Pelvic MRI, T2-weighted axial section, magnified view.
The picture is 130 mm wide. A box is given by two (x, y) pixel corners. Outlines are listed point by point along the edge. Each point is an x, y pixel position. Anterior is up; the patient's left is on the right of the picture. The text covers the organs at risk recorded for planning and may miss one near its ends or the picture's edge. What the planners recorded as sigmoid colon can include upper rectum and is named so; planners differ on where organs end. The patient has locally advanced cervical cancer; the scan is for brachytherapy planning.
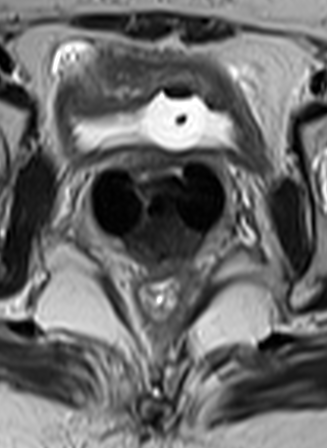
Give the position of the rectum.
Outline (149, 275) (184, 275) (190, 281) (184, 307) (168, 325) (155, 325) (136, 303) (136, 288).
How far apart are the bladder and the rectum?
A gap of 49 mm separates the urinary bladder from the rectum on this image.
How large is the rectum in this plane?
The rectum measures 2.2 x 2.1 cm (width x depth).
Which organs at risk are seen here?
Organs at risk on this slice: the urinary bladder and the rectum.
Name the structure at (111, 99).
Urinary bladder.